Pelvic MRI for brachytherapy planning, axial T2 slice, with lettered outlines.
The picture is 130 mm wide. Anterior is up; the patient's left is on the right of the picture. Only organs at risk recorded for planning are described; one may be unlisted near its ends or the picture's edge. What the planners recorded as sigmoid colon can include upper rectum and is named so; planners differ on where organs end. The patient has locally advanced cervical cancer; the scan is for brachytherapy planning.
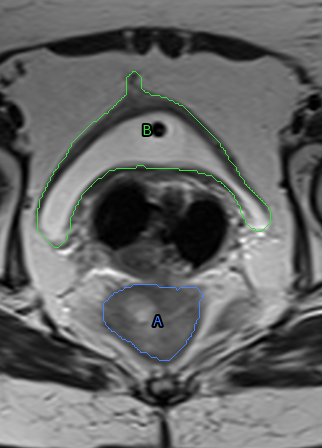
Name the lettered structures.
A: rectum
B: bladder